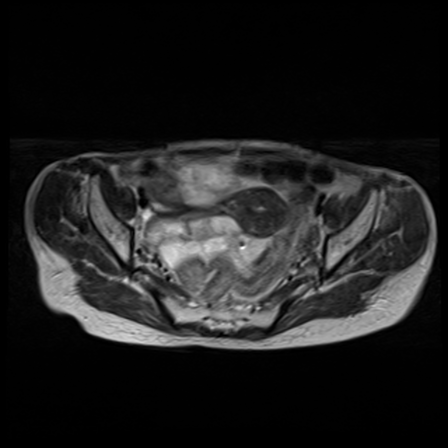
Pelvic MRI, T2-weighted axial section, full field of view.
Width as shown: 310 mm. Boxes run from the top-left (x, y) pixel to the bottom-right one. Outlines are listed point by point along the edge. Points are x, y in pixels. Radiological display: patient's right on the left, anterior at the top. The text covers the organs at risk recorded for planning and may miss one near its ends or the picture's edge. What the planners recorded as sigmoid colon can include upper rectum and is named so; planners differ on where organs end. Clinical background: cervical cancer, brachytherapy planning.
The slice passes about 5 cm cranial to the center of the femoral heads. The upper rectum/sigmoid is seen across the midline.
Positions:
- Upper rectum/sigmoid: outline 290,230 297,234 291,261 258,291 247,294 224,291 214,298 193,298 181,282 181,272 191,262 207,265 217,258 233,258 244,268 249,268 283,233